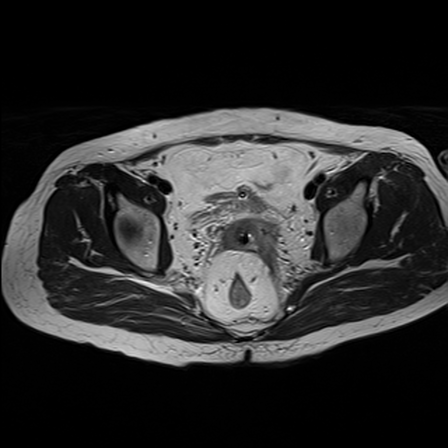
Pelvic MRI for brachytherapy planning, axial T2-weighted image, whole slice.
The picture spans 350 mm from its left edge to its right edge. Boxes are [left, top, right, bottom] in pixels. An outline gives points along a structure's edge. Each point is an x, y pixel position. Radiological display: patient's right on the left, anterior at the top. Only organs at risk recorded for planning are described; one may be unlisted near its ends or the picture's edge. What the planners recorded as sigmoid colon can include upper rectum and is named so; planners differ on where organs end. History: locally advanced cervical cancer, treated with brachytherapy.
This image is taken about 2.5 cm above the center of the femoral heads. Organs at risk on this image: the urinary bladder and the rectum. The rectum is 1.8 x 2.6 cm in width and depth here.
[{"name": "urinary bladder", "at": "outline 240,186 247,186 265,205 265,207 258,213 252,213 248,210 235,210 213,214 206,220 196,224 192,224 189,221 195,212 210,205 209,202 206,202 203,199 206,195 213,195 219,192 234,192"}, {"name": "rectum", "at": "outline 237,275 241,277 251,297 251,300 244,307 234,307 230,301 231,283"}]